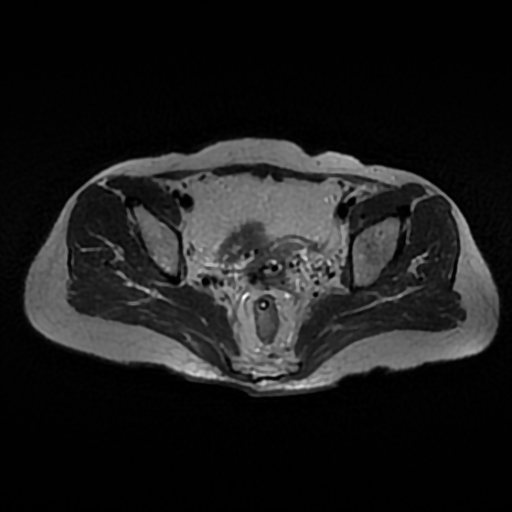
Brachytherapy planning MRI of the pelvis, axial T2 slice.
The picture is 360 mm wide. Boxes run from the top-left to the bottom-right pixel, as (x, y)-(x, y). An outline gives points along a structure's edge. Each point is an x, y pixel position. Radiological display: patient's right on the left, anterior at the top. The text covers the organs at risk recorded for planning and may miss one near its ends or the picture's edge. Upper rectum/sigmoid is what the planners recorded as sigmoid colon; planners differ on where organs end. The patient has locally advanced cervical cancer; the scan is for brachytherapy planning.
This image is taken about 3 cm cranial to the center of the femoral heads. Organs at risk on this image: the bladder and the rectum. The rectum measures 18 x 34 mm (width x depth).
Positions:
- Bladder: outline (248, 222) (258, 222) (263, 224) (266, 240) (265, 246) (240, 254) (229, 264) (220, 262) (217, 258) (217, 251) (220, 245) (231, 233)
- Rectum: outline (264, 294) (270, 294) (275, 298) (274, 306) (278, 316) (276, 332) (269, 342) (259, 339) (254, 327) (254, 302)